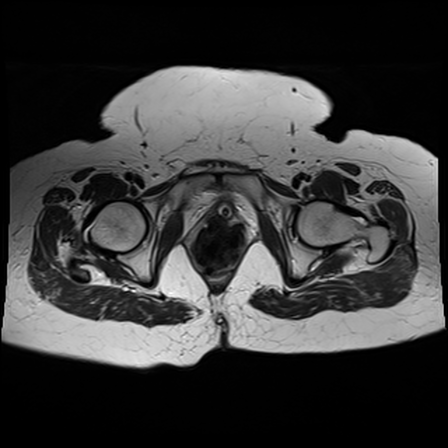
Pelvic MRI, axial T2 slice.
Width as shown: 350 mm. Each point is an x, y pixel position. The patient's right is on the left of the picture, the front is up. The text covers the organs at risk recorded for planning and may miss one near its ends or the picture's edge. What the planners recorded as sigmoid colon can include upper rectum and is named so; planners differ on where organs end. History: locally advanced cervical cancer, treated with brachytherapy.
Level: about 1 cm caudal to the center of the femoral heads. Organs at risk on this image: the right femoral head.
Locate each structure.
The right femoral head is seen at (121, 226).